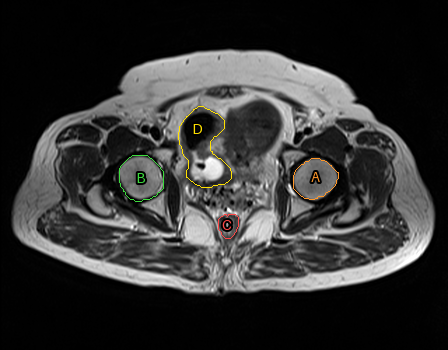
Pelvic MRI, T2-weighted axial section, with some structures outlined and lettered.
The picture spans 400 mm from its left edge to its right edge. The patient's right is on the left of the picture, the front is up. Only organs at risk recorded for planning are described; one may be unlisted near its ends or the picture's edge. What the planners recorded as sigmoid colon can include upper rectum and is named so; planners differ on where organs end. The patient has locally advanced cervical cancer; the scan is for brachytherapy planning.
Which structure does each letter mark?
A: left femoral head
B: right femoral head
C: rectum
D: bladder
This image is taken near the center of the femoral heads. The bladder measures 49 x 72 mm (width x depth).